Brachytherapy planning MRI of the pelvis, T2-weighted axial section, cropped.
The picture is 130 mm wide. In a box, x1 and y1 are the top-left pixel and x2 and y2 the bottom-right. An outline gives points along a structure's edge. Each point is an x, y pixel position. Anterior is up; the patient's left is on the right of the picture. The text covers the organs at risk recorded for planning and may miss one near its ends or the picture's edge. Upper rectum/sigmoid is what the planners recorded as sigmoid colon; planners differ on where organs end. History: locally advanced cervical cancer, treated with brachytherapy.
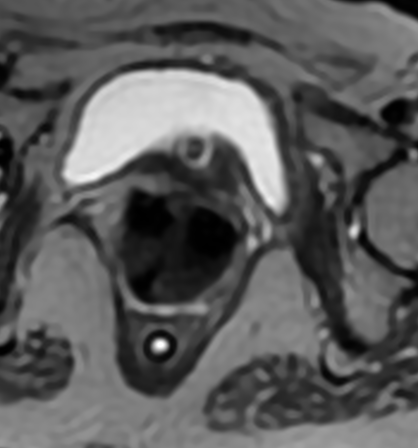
Organs at risk on this slice: the urinary bladder and the rectum. The urinary bladder is 7.3 x 5.0 cm in width and depth on this image. The rectum is 2.4 x 2.0 cm in width and depth here. A gap of 39 mm separates the urinary bladder from the rectum on this image.
Structures:
- Urinary bladder: box x1=57 y1=55 x2=293 y2=216
- Rectum: box x1=129 y1=311 x2=207 y2=374